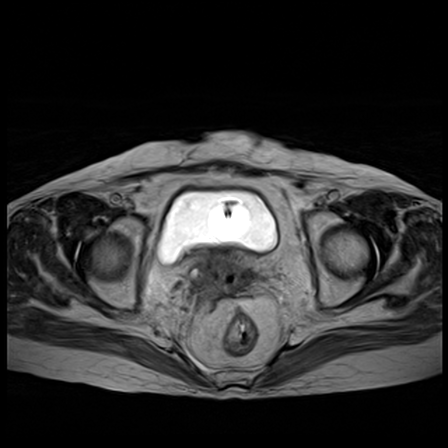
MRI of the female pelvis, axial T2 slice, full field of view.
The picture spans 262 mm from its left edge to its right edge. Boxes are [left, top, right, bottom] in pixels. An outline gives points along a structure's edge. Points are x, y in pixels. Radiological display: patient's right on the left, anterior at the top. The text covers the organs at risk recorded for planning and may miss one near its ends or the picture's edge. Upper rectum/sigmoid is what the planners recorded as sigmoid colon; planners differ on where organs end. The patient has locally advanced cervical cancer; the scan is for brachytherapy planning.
Level: about 1 cm above the center of the femoral heads. The rectum measures 20 x 26 mm (width x depth).
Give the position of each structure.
Bladder: box [153, 182, 278, 262].
The rectum occupies box [224, 311, 258, 355].
The right femoral head is seen at box [90, 232, 129, 279].
The left femoral head occupies box [323, 225, 367, 278].